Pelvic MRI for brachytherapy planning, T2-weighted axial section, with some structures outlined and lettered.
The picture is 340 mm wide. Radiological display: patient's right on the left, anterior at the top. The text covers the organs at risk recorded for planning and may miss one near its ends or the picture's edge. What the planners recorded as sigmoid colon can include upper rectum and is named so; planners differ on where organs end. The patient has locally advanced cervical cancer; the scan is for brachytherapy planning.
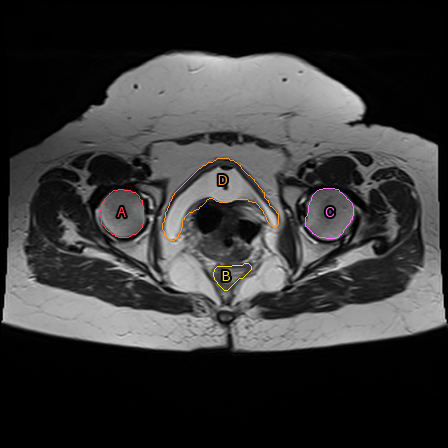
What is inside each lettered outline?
A: right femoral head
B: rectum
C: left femoral head
D: bladder
This image is taken near the center of the femoral heads. A gap of 34 mm separates the bladder from the rectum on this image.